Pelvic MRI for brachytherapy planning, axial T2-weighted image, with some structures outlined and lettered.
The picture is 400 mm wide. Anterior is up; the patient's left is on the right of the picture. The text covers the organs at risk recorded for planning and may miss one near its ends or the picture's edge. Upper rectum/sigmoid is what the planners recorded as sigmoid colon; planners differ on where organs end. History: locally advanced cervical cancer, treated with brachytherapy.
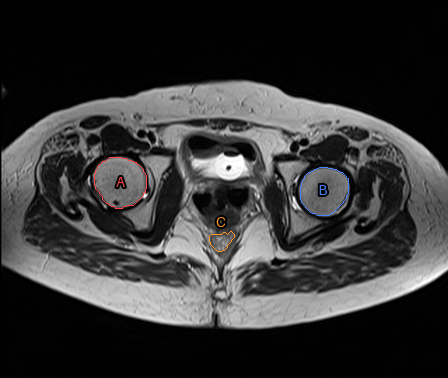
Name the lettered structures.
A: right femoral head
B: left femoral head
C: rectum
This image is taken near the center of the femoral heads. The bladder is 76 x 46 mm in width and depth on this image. The rectum measures 24 x 19 mm (width x depth). The bladder and the rectum lie 46 mm apart at their closest.